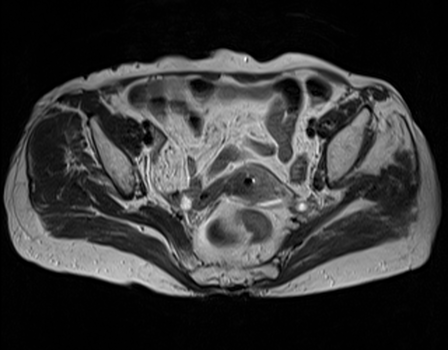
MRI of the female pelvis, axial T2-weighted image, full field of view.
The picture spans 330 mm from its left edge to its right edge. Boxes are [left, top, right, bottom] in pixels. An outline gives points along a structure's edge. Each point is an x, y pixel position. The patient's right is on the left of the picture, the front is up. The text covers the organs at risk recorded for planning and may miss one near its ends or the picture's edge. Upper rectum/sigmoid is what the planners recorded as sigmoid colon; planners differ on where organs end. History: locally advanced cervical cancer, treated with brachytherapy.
Level: about 4 cm above the center of the femoral heads. The rectum is 4.8 x 2.8 cm in width and depth here.
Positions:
- Rectum: outline 223,210 252,210 262,214 272,223 270,235 256,244 217,247 207,237 207,231 212,219